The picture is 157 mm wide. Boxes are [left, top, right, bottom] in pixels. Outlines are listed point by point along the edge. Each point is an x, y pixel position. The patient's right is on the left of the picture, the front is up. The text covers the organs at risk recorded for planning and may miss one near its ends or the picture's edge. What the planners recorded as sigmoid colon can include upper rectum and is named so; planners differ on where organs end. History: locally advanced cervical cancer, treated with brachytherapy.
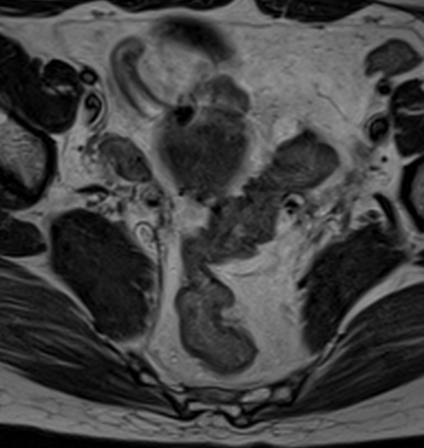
Brachytherapy planning MRI of the pelvis, T2-weighted axial section, close-up.
The upper rectum/sigmoid lies across the midline.
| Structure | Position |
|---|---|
| upper rectum/sigmoid | outline 297,131 316,133 332,151 334,166 286,204 259,248 217,268 230,288 230,303 219,319 250,336 252,356 235,372 208,370 191,356 173,312 184,279 180,241 204,222 219,195 257,171 |